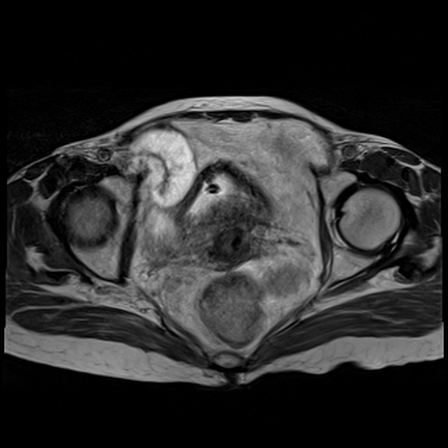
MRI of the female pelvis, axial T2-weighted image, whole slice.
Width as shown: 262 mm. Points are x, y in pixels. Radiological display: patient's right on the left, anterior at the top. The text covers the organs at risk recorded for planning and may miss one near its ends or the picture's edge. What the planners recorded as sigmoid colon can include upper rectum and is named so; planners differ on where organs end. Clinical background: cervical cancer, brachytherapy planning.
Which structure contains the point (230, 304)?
Rectum.
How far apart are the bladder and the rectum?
A gap of 30 mm separates the urinary bladder from the rectum on this image.
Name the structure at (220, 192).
Urinary bladder.
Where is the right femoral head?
(94, 212).
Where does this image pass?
The slice passes about 1 cm cranial to the center of the femoral heads.
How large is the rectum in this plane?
The rectum measures 38 x 43 mm (width x depth).